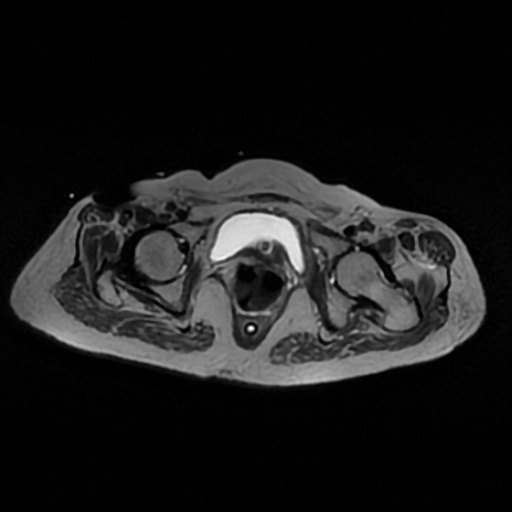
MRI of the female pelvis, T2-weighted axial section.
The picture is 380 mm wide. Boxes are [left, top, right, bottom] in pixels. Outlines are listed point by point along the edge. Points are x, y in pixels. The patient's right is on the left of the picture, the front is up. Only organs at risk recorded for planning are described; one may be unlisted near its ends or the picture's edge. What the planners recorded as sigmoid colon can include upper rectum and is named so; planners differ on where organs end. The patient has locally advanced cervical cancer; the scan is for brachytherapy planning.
Level: about 1 cm caudal to the center of the femoral heads. Organs at risk on this image: the bladder, the rectum and the right femoral head. The rectum is 24 x 20 mm in width and depth here.
Bladder: outline 252,207 277,210 298,221 306,258 304,273 295,271 279,245 269,254 245,248 225,260 210,262 208,249 220,221 237,210.
The rectum occupies outline 241,314 246,317 267,316 269,317 270,322 255,338 251,340 247,340 243,336 240,322 238,319 239,315.
Right femoral head: outline 156,231 170,232 183,257 175,274 167,279 148,276 135,263 135,250 139,242.